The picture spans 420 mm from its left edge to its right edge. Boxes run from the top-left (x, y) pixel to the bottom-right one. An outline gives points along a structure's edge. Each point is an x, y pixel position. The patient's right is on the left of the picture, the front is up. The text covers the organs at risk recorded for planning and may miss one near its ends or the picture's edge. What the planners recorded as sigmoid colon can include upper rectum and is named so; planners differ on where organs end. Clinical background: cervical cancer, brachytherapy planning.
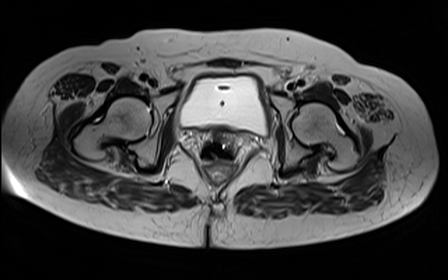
Brachytherapy planning MRI of the pelvis, T2-weighted axial section.
The slice passes about 1 cm caudal to the center of the femoral heads. This slice includes the urinary bladder and the rectum. A gap of 32 mm separates the urinary bladder from the rectum on this image.
The urinary bladder is seen at box (179, 71) to (268, 136).
Rectum: box (204, 164) to (237, 184).